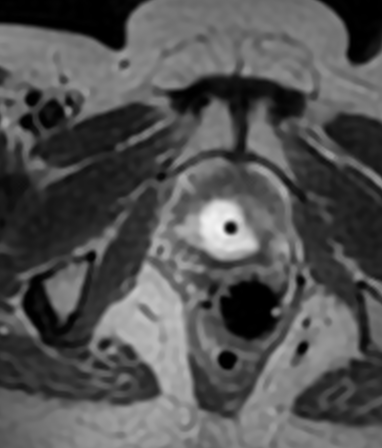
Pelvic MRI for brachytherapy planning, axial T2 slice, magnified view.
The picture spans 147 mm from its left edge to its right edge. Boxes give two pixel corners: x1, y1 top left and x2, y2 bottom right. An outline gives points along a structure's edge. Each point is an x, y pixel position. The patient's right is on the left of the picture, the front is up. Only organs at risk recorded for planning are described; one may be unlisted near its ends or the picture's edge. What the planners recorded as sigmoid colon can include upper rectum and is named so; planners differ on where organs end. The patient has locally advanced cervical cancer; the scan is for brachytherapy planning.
The urinary bladder is 4.2 x 3.7 cm in width and depth on this image.
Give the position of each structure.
The urinary bladder occupies outline 239,172 255,174 278,200 265,257 216,265 174,245 170,227 180,196 204,178.